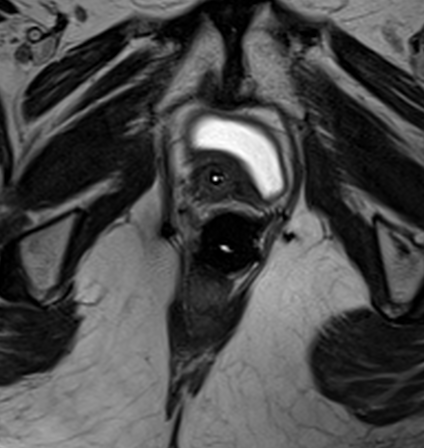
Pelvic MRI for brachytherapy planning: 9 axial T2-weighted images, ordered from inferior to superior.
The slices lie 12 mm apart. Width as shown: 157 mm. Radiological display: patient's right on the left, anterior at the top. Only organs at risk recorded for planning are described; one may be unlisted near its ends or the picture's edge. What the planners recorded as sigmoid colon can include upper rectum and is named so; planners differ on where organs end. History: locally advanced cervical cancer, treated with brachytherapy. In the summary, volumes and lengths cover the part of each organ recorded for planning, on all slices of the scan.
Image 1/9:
Organs at risk on this slice: the bladder. The bladder measures 37 x 31 mm (width x depth).
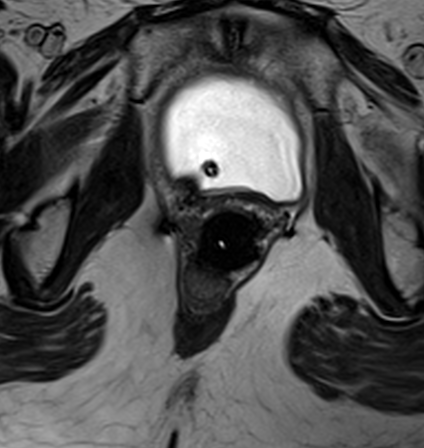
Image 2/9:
Organs at risk on this slice: the bladder. The bladder measures 56 x 48 mm (width x depth).
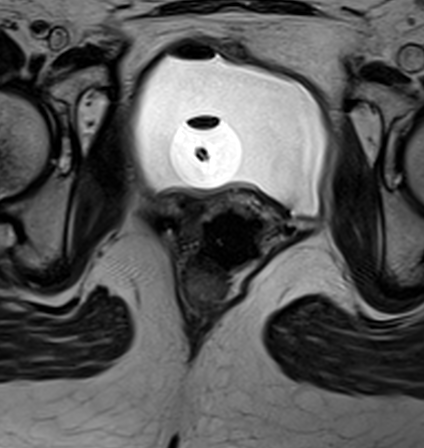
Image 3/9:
Organs at risk on this image: the bladder. The bladder is 74 x 68 mm in width and depth on this image.
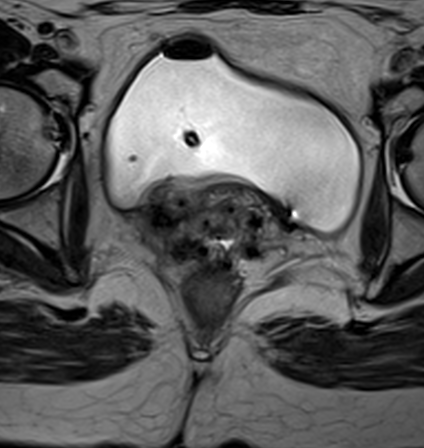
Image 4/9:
Organs at risk on this image: the bladder and the rectum. A gap of 26 mm separates the bladder from the rectum on this image.
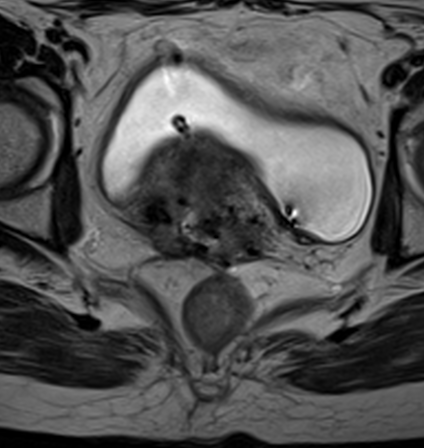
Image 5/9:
Organs at risk on this image: the bladder and the rectum. The bladder is 102 x 76 mm in width and depth on this image.
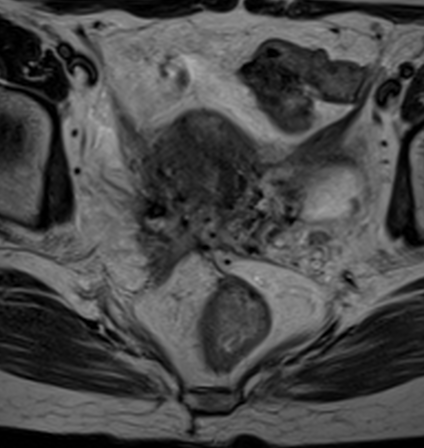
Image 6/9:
Organs at risk on this slice: the bladder and the rectum. The bladder is 26 x 26 mm in width and depth on this image.
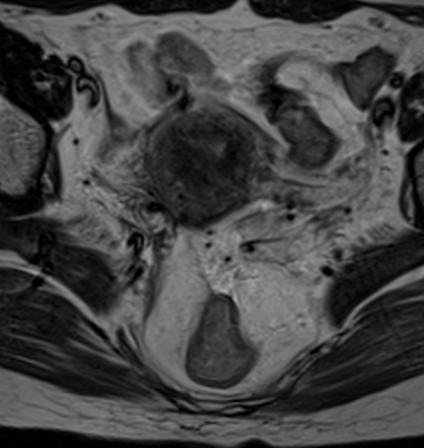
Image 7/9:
This slice includes the rectum.
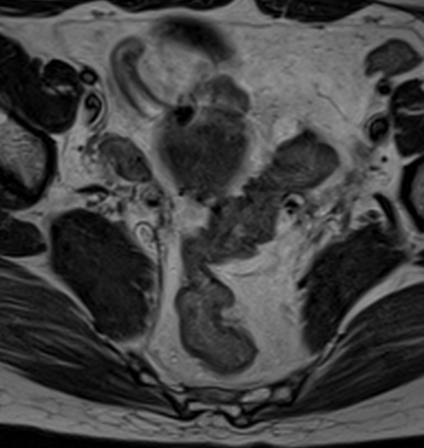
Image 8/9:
Organs at risk on this image: the upper rectum/sigmoid colon. The upper rectum/sigmoid colon is seen across the midline.
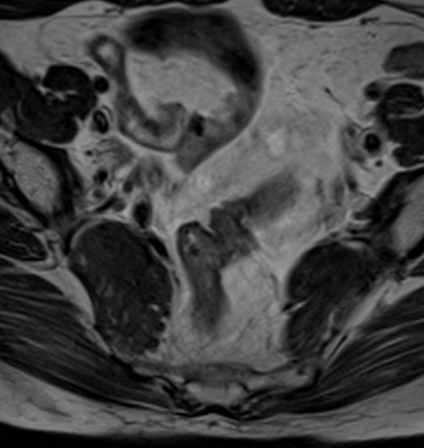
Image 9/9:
This slice includes the upper rectum/sigmoid colon. The upper rectum/sigmoid colon is seen across the midline.
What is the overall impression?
- Bladder, as recorded: about 181 mL, 7.0 cm tall.
- Rectum, recorded part: about 31 mL over 5.4 cm.
- The recorded part of the upper rectum/sigmoid colon is 1.8 cm tall, about 33 mL.
- The rectum is deepest on image 7 (36 mm front to back).